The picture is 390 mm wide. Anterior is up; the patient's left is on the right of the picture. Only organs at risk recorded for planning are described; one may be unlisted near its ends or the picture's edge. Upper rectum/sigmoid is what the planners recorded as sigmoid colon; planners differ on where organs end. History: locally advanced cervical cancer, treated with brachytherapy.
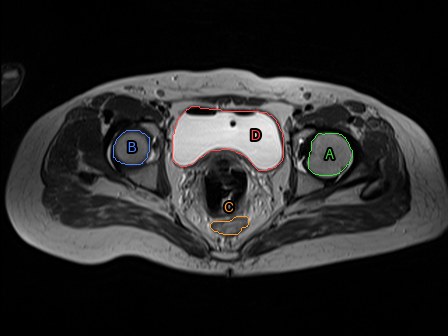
Pelvic MRI for brachytherapy planning, T2-weighted axial section, with lettered outlines.
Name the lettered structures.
A: left femoral head
B: right femoral head
C: rectum
D: urinary bladder
The slice passes about 1 cm cranial to the center of the femoral heads. The urinary bladder measures 98 x 56 mm (width x depth).